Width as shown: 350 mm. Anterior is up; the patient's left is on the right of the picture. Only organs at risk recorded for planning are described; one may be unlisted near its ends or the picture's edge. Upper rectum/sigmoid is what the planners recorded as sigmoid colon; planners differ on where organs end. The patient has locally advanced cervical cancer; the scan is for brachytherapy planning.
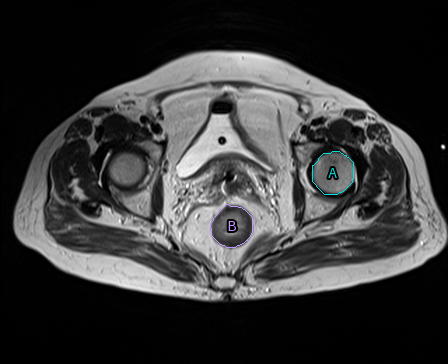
MRI of the female pelvis, axial T2 slice, with lettered outlines.
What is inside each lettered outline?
A: left femoral head
B: rectum
This image is taken about 1 cm cranial to the center of the femoral heads.